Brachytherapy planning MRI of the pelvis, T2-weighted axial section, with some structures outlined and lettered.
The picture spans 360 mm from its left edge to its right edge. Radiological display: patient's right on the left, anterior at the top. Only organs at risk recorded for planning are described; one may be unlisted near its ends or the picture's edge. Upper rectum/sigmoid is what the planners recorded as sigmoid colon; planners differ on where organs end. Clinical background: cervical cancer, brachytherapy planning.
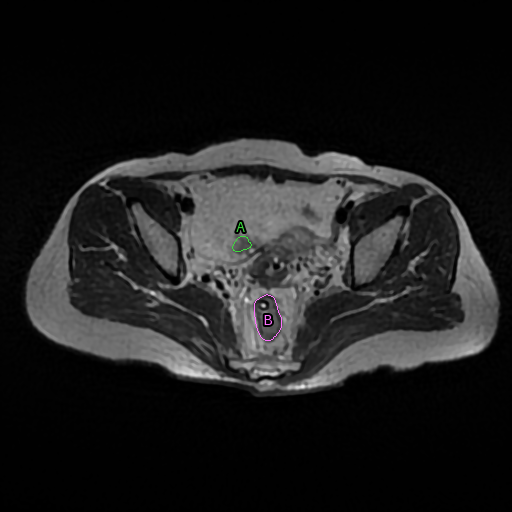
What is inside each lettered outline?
A: bladder
B: rectum
This image is taken about 3.5 cm cranial to the center of the femoral heads.